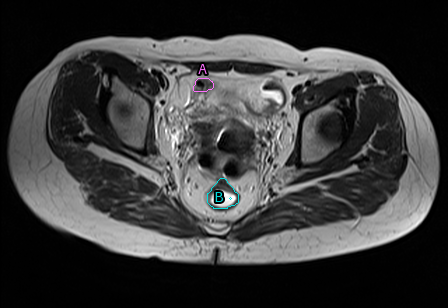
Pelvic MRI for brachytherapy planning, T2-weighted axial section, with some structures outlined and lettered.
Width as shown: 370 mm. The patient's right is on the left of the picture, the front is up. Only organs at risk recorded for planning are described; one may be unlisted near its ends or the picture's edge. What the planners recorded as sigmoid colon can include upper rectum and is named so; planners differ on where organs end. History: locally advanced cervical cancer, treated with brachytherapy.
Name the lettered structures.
A: bladder
B: rectum
This image is taken about 2.5 cm above the center of the femoral heads.